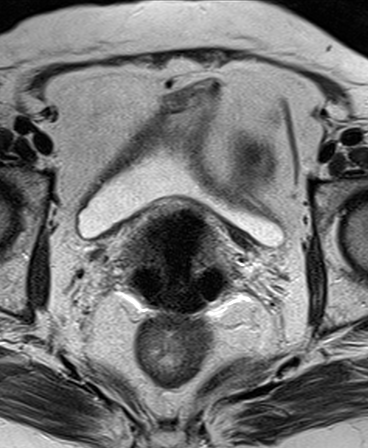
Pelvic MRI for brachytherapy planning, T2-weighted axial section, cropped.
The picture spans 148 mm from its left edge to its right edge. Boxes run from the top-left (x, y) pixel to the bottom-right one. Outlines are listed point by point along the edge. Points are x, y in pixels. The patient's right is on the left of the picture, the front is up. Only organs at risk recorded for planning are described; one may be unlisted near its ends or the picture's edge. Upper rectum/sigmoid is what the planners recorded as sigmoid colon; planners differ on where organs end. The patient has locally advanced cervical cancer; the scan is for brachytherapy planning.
The urinary bladder measures 86 x 68 mm (width x depth). The rectum measures 31 x 30 mm (width x depth). The urinary bladder and the rectum lie 38 mm apart at their closest.
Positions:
- Urinary bladder: outline 207,78 220,87 220,112 202,146 207,176 279,216 286,226 285,238 266,246 188,196 167,196 106,233 78,235 78,206 150,118 159,98
- Rectum: box (135, 313) to (210, 386)